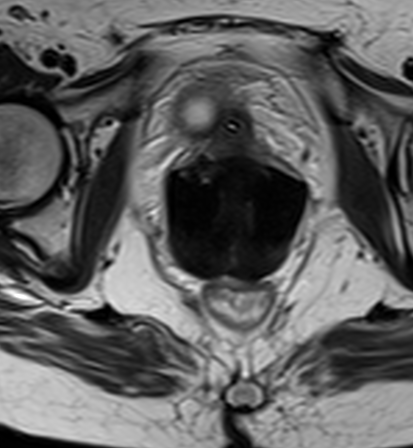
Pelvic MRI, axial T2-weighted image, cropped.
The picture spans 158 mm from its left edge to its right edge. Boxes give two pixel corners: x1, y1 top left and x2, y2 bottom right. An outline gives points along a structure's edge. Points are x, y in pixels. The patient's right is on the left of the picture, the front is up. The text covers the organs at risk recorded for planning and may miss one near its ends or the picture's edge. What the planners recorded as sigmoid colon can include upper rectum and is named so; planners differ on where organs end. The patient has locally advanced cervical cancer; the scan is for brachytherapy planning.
The rectum measures 27 x 16 mm (width x depth). The bladder and the rectum lie 60 mm apart at their closest.
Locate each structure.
Bladder: outline 201,79 212,79 218,84 218,115 204,131 176,131 170,126 170,104.
Rectum: outline 212,287 220,293 268,290 273,295 273,301 248,326 237,326 229,323 207,301 207,293.